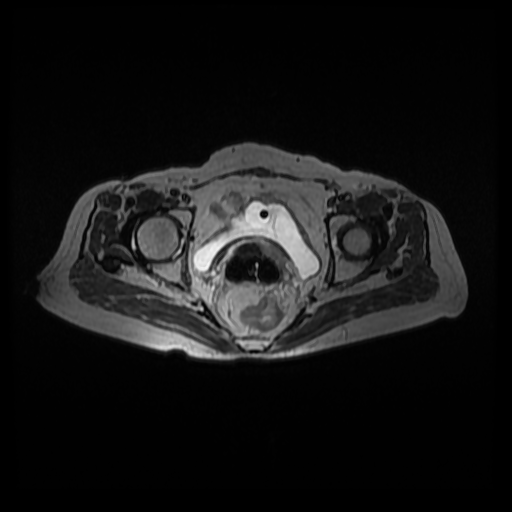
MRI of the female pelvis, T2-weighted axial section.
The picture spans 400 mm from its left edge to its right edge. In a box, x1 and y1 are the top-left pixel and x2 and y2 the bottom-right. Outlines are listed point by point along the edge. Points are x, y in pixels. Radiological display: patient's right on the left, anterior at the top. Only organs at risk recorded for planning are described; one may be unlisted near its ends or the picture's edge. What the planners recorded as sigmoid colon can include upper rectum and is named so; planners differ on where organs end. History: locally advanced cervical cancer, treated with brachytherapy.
Level: about 1 cm cranial to the center of the femoral heads. The urinary bladder is 101 x 68 mm in width and depth on this image. The rectum measures 34 x 30 mm (width x depth).
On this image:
- Urinary bladder: outline 259,193 272,194 296,214 318,254 317,272 310,278 300,278 286,251 266,237 239,239 211,268 203,272 194,271 191,257 196,248 223,227 231,213
- Rectum: outline 269,292 275,297 277,309 283,314 282,318 269,330 260,330 251,324 243,322 241,319 243,310 252,304 256,304 260,298
- Right femoral head: outline 150,217 170,219 177,228 176,246 169,256 164,259 147,258 138,249 137,235 139,227
- Left femoral head: outline 357,227 362,227 366,230 368,234 368,244 361,252 353,253 346,250 344,246 344,237 348,230